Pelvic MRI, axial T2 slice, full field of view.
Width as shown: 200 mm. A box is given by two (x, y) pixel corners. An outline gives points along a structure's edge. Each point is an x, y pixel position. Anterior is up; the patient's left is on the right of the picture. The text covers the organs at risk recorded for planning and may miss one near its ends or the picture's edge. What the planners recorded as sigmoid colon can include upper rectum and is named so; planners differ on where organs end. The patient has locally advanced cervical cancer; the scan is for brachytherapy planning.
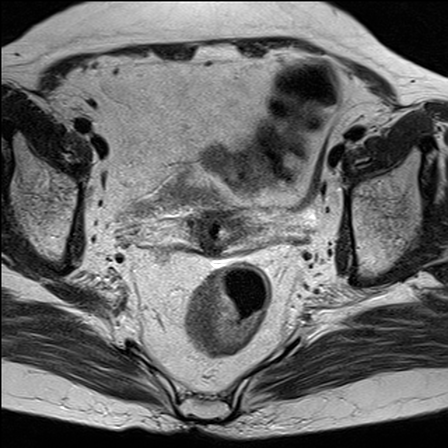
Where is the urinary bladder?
Outline (179, 172) (184, 174) (185, 177) (182, 185) (186, 188) (198, 191) (210, 189) (217, 191) (223, 199) (221, 205) (214, 206) (203, 200) (175, 200) (170, 203) (151, 206) (135, 217) (123, 216) (122, 213) (123, 209) (136, 198) (161, 186).
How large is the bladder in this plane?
The urinary bladder is 46 x 21 mm in width and depth on this image.
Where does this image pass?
Level: about 2 cm above the center of the femoral heads.
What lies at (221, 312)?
Rectum.
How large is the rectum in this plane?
The rectum is 42 x 44 mm in width and depth here.